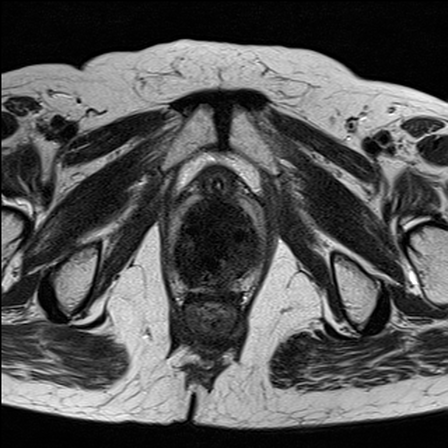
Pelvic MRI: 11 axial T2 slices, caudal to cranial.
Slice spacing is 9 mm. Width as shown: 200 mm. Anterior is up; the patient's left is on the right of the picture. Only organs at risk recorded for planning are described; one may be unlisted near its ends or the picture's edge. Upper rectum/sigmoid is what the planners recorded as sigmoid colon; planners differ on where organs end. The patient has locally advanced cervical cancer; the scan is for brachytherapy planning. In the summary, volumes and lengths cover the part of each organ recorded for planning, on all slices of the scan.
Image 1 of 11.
This image is taken about 3.5 cm caudal to the center of the femoral heads. Organs at risk on this slice: the rectum.
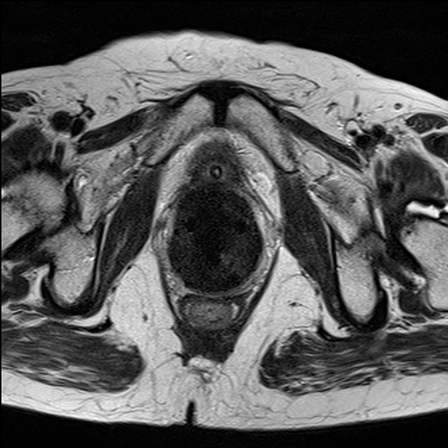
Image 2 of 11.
The slice passes about 2.5 cm caudal to the center of the femoral heads. Organs at risk on this image: the rectum.
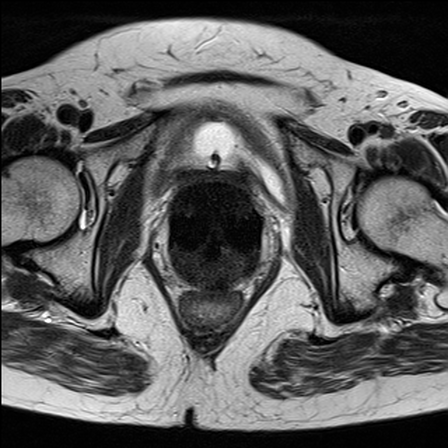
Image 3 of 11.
The slice passes about 1.5 cm caudal to the center of the femoral heads. Organs at risk on this image: the urinary bladder and the rectum.
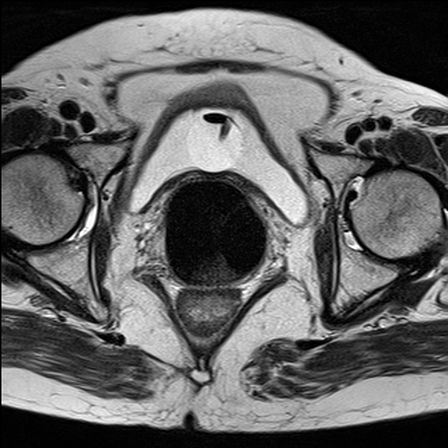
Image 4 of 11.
Level: about 1 cm below the center of the femoral heads. This slice includes the urinary bladder and the rectum.
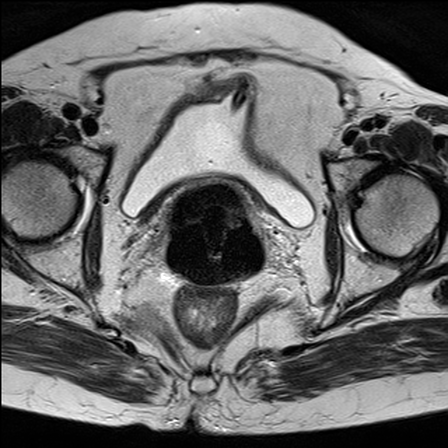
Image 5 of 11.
Level: near the widest part of the femoral heads. Organs at risk on this image: the urinary bladder, the rectum and both femoral heads. On this section the femoral heads are 3.7 cm (right) and 4.0 cm (left) across.
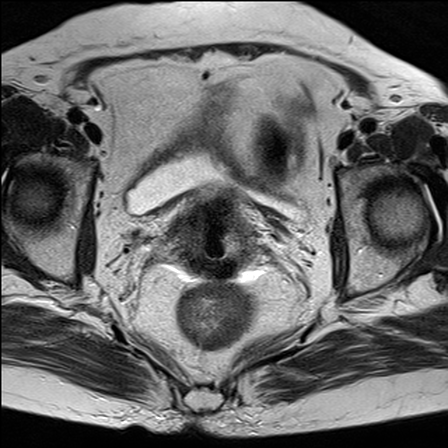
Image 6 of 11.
Level: about 1 cm cranial to the center of the femoral heads. This slice includes the urinary bladder, the rectum and both femoral heads. The urinary bladder is 8.3 x 6.2 cm in width and depth on this image. The rectum measures 3.3 x 3.0 cm (width x depth).
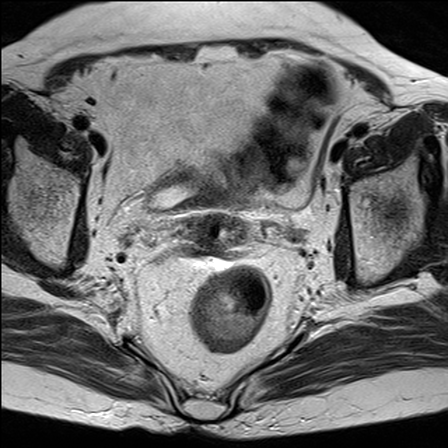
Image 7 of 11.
Level: about 2 cm above the center of the femoral heads. Organs at risk on this slice: the urinary bladder and the rectum.
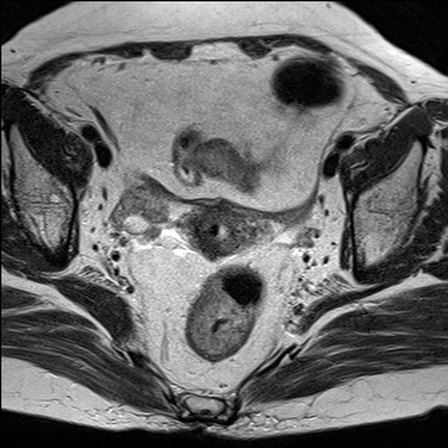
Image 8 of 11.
Level: about 3 cm above the center of the femoral heads. Organs at risk on this image: the rectum.
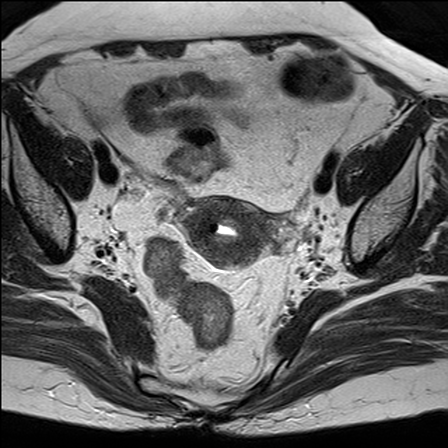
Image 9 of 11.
The slice passes about 4 cm above the center of the femoral heads. Organs at risk on this image: the upper rectum/sigmoid colon.
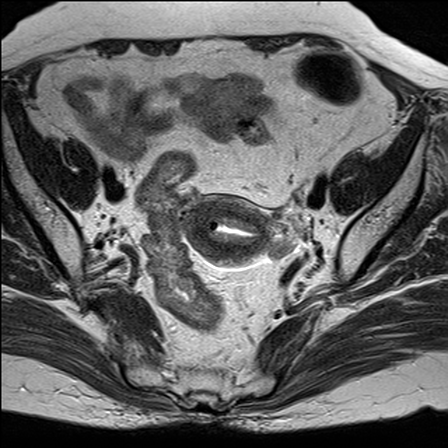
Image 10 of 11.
The slice passes about 4.5 cm above the center of the femoral heads. Organs at risk on this image: the upper rectum/sigmoid colon. The upper rectum/sigmoid colon is seen to the patient's right of the midline.
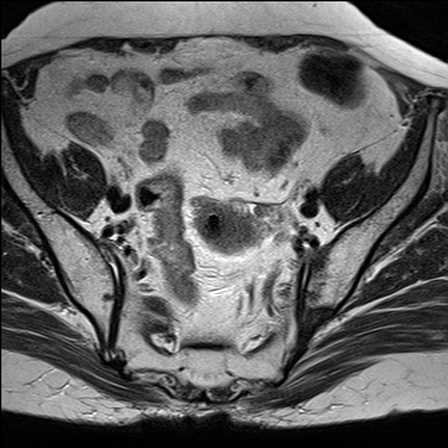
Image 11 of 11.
Level: about 5.5 cm above the center of the femoral heads. Organs at risk on this image: the upper rectum/sigmoid colon. The upper rectum/sigmoid colon lies to the patient's right of the midline.
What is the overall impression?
- The urinary bladder takes up about 83 mL and is 4.5 cm tall as recorded.
- The recorded part of the rectum is 7.5 cm tall, about 51 mL.
- The recorded part of the upper rectum/sigmoid colon is 2.4 cm tall, about 29 mL.
- The rectum is deepest on image 8 (43 mm front to back).
- The femoral heads are widest near image 5.